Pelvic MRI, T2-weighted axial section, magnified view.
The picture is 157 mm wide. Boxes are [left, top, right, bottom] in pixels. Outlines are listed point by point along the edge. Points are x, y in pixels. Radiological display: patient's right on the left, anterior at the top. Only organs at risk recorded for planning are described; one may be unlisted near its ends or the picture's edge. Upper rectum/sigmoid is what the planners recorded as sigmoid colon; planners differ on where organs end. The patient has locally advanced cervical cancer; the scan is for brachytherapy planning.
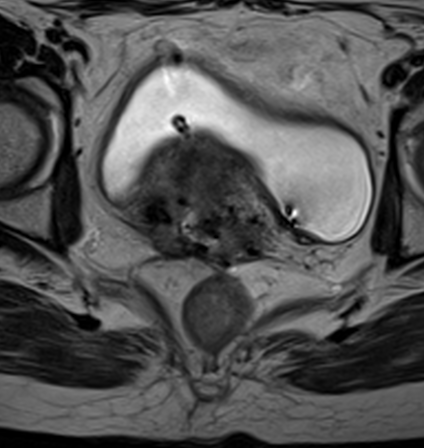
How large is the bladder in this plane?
The urinary bladder measures 102 x 76 mm (width x depth).
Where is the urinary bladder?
Outline 164,43 182,60 257,102 294,115 325,115 358,133 370,151 370,197 365,222 350,244 316,244 299,235 239,155 215,140 171,138 129,195 104,195 98,180 100,144 120,87.
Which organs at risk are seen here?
Organs at risk on this image: the urinary bladder and the rectum.
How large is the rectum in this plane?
The rectum is 26 x 29 mm in width and depth here.
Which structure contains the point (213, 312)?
Rectum.